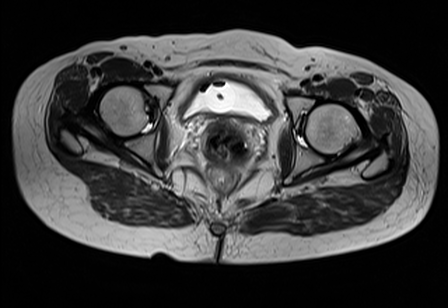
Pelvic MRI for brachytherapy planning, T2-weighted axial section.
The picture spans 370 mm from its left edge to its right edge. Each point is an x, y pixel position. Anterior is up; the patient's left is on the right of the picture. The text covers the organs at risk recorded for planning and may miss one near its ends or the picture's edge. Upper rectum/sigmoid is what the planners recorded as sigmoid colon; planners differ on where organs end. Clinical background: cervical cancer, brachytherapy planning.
Level: near the center of the femoral heads. The urinary bladder is 82 x 40 mm in width and depth on this image. The rectum is 24 x 22 mm in width and depth here. A gap of 42 mm separates the urinary bladder from the rectum on this image.
Positions:
- Urinary bladder: (214, 94)
- Rectum: (223, 179)
- Right femoral head: (122, 109)
- Left femoral head: (329, 128)